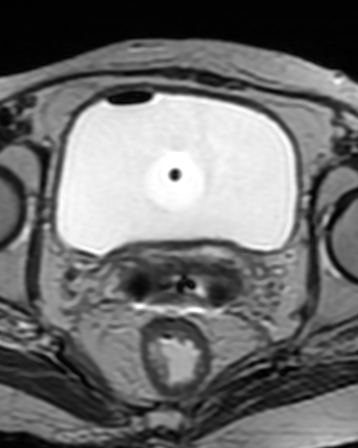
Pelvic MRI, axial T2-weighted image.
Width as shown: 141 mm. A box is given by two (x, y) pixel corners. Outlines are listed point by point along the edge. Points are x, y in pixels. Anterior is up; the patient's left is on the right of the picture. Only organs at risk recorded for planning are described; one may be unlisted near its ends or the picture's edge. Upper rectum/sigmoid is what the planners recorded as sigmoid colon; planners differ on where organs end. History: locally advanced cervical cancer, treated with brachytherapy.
The bladder measures 98 x 69 mm (width x depth). The rectum measures 26 x 31 mm (width x depth). The bladder and the rectum lie 29 mm apart at their closest.
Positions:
- Bladder: outline (123, 83) (223, 91) (258, 102) (281, 120) (298, 150) (295, 226) (282, 249) (155, 242) (89, 258) (64, 246) (51, 222) (64, 132) (85, 101)
- Rectum: outline (160, 317) (183, 317) (190, 320) (209, 344) (207, 371) (187, 394) (168, 394) (161, 390) (147, 365) (145, 330) (150, 322)